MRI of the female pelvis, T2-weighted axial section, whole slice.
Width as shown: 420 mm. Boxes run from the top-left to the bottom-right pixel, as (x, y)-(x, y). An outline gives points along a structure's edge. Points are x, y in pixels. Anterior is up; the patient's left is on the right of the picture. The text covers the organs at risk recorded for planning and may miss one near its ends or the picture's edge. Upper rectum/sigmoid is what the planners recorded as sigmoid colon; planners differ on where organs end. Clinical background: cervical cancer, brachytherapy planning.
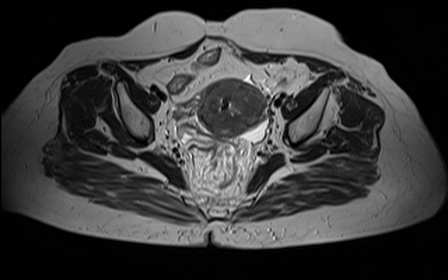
Level: about 4 cm cranial to the center of the femoral heads. The upper rectum/sigmoid is seen across the midline.
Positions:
- Upper rectum/sigmoid: outline (182, 125) (193, 126) (209, 136) (230, 142) (237, 147) (234, 177) (227, 186) (214, 188) (205, 182) (203, 174) (213, 161) (214, 150) (181, 144) (178, 140) (178, 128)